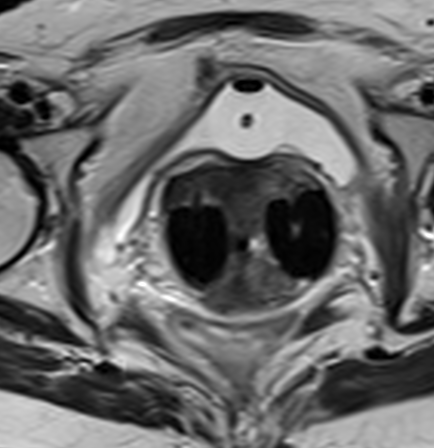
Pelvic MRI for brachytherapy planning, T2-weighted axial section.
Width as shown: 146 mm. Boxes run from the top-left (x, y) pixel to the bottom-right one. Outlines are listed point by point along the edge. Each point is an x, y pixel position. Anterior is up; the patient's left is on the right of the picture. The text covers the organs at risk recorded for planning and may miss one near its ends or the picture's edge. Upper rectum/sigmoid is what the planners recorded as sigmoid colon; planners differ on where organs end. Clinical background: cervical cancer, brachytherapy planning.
This slice includes the bladder and the rectum. The bladder measures 92 x 71 mm (width x depth). The rectum is 43 x 27 mm in width and depth here.
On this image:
- Bladder: outline 204,56 268,66 314,96 348,130 364,158 364,179 342,188 290,152 253,161 219,148 198,152 155,182 124,256 102,265 93,256 99,213 118,182 170,136 198,93
- Rectum: outline 173,308 231,324 265,324 284,314 293,314 296,321 262,357 250,382 241,385 216,360 179,336 170,321